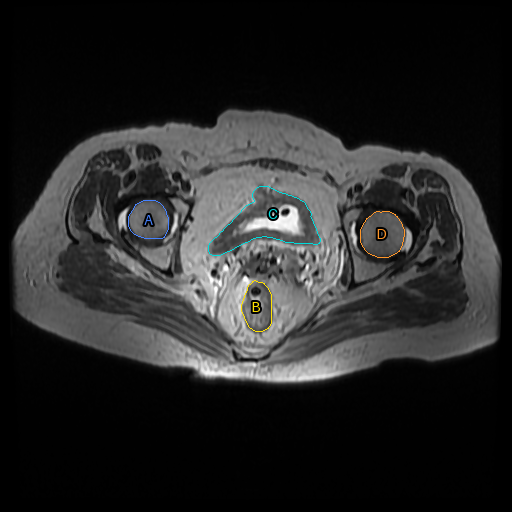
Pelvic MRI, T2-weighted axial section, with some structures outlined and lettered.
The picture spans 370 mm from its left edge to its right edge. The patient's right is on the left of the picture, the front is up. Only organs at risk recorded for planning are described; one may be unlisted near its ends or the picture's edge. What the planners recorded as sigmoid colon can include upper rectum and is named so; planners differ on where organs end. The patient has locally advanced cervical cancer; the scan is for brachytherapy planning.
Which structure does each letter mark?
A: right femoral head
B: rectum
C: urinary bladder
D: left femoral head
The slice passes about 1 cm cranial to the center of the femoral heads. The rectum measures 2.2 x 3.8 cm (width x depth). The urinary bladder and the rectum lie 27 mm apart at their closest.